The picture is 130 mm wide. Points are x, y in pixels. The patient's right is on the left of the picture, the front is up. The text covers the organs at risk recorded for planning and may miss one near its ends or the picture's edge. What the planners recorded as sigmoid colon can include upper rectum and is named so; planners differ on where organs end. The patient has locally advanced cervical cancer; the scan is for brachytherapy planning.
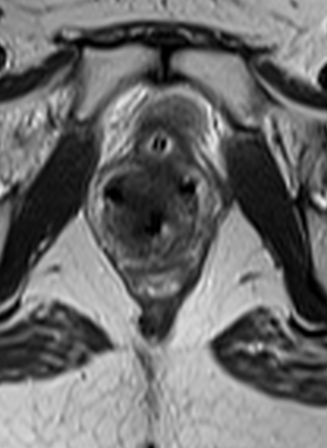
Pelvic MRI, axial T2 slice.
Organs at risk on this slice: the bladder and the rectum. The bladder measures 28 x 18 mm (width x depth). The rectum is 28 x 16 mm in width and depth here. The bladder and the rectum lie 48 mm apart at their closest.
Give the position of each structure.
The bladder is seen at (187, 118).
Rectum: (171, 278).